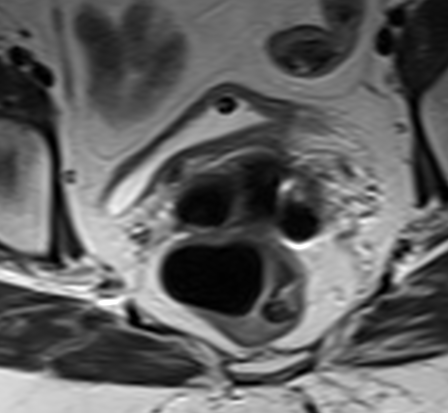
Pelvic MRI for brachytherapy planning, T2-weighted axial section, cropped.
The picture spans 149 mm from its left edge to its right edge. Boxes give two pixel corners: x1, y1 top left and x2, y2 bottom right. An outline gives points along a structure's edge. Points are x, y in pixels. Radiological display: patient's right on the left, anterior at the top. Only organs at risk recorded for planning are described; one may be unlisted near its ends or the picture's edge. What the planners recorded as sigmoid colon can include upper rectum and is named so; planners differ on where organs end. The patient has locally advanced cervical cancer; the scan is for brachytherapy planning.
Organs at risk on this slice: the bladder and the rectum. The bladder is 65 x 43 mm in width and depth on this image.
Bladder: outline 218,85 240,85 290,107 287,135 271,144 184,156 128,206 103,209 100,200 116,166 144,147 169,113.
The rectum occupies outline 197,237 271,240 293,252 302,265 302,308 293,324 268,339 234,339 166,302 162,259 175,243.